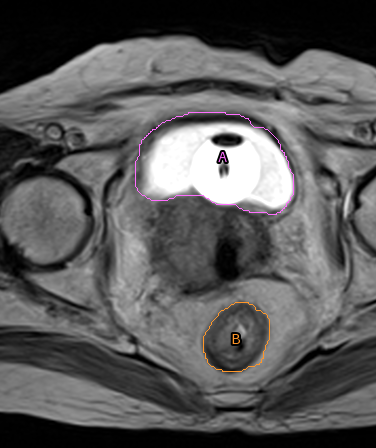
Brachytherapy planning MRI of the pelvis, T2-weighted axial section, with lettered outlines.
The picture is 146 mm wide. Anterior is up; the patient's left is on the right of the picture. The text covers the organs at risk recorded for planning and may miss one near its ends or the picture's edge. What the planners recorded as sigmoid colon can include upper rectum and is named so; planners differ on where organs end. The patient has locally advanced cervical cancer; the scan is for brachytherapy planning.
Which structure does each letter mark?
A: bladder
B: rectum